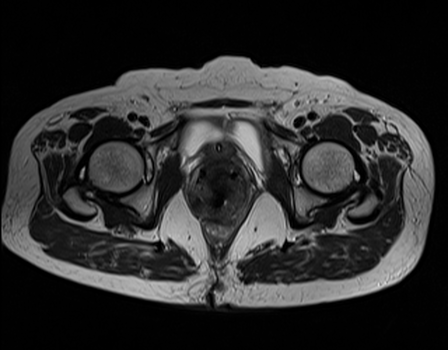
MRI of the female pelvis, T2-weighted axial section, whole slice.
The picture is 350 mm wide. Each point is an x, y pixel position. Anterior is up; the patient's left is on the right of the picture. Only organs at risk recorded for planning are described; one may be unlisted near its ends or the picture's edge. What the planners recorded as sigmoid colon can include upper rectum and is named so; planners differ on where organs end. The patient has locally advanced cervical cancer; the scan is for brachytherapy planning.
Level: near the center of the femoral heads. Organs at risk on this image: the urinary bladder, the rectum and both femoral heads. The urinary bladder measures 67 x 39 mm (width x depth). The urinary bladder and the rectum lie 46 mm apart at their closest.
Structures:
- Urinary bladder: (195, 133)
- Rectum: (221, 231)
- Right femoral head: (115, 167)
- Left femoral head: (328, 168)